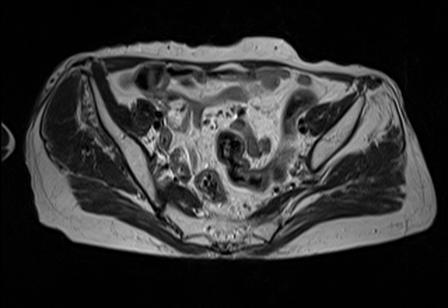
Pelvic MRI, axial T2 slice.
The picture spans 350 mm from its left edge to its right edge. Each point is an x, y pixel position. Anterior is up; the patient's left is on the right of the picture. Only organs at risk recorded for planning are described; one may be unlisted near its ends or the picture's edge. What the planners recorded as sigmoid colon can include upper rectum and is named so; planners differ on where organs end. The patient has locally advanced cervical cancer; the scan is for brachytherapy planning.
Level: about 5.5 cm cranial to the center of the femoral heads. The upper rectum/sigmoid colon is seen to the patient's right of the midline.
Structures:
- Upper rectum/sigmoid colon: (212, 185)